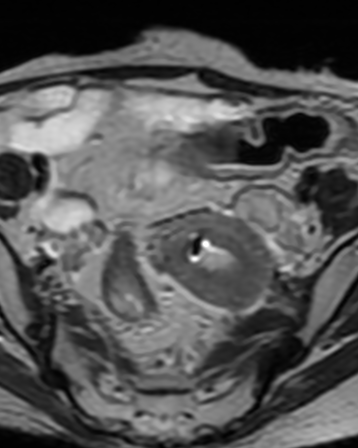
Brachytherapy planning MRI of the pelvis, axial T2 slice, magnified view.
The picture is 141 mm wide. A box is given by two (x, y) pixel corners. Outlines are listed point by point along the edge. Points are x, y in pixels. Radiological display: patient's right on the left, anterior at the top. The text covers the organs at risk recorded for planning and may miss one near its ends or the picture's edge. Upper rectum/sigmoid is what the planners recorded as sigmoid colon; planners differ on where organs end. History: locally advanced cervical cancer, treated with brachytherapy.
The bladder is 27 x 19 mm in width and depth on this image. The upper rectum/sigmoid colon is seen to the patient's right of the midline.
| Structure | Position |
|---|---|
| bladder | box (107, 151)-(174, 198) |
| upper rectum/sigmoid colon | box (102, 231)-(155, 321) |